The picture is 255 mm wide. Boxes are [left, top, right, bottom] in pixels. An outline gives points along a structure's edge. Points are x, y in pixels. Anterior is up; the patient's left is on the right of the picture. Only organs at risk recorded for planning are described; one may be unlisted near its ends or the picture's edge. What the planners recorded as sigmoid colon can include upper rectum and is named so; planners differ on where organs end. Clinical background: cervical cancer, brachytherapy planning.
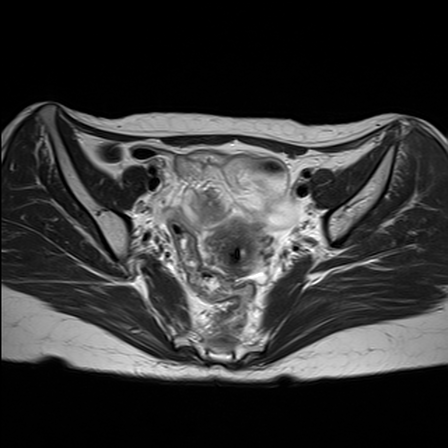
Pelvic MRI for brachytherapy planning, axial T2 slice, full field of view.
The slice passes about 5 cm cranial to the center of the femoral heads. The upper rectum/sigmoid lies across the midline.
Structures:
- Upper rectum/sigmoid: outline 172,221 181,221 193,234 200,258 207,268 228,276 234,283 255,284 255,296 244,325 231,342 221,342 213,332 213,328 219,312 233,308 238,300 213,301 191,284 188,270 177,256 171,231